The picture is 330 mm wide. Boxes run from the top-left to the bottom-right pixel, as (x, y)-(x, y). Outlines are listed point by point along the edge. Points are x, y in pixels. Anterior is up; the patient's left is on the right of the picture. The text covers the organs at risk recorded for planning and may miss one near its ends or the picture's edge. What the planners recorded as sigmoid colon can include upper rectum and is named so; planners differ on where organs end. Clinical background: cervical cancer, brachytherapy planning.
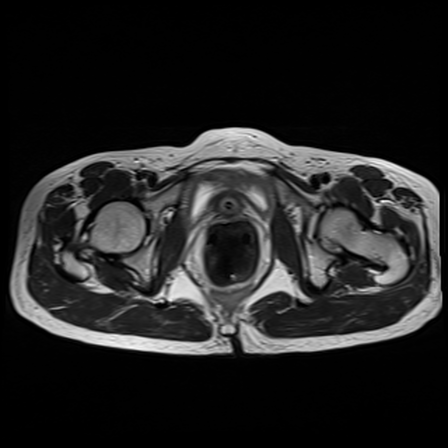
MRI of the female pelvis, axial T2 slice, whole slice.
This image is taken about 1 cm below the center of the femoral heads. The urinary bladder measures 5.8 x 3.5 cm (width x depth). The rectum is 2.9 x 2.2 cm in width and depth here. The urinary bladder and the rectum lie 52 mm apart at their closest.
The urinary bladder occupies outline (210, 175) (233, 175) (254, 181) (263, 189) (268, 207) (261, 210) (245, 195) (228, 191) (219, 195) (193, 221) (191, 209) (195, 189).
The rectum is seen at outline (244, 287) (248, 287) (249, 291) (235, 305) (228, 315) (224, 315) (223, 304) (212, 296) (212, 291) (216, 290) (219, 293) (234, 293).